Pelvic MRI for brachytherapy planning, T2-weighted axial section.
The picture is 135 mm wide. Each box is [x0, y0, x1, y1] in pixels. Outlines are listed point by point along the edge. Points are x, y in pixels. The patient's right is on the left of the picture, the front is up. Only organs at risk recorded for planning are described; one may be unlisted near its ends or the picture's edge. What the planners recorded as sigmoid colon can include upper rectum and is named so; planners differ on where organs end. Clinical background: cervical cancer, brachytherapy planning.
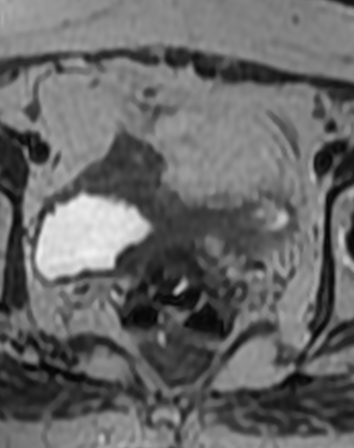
The bladder measures 10.1 x 5.8 cm (width x depth). The rectum measures 2.7 x 1.7 cm (width x depth). A gap of 29 mm separates the bladder from the rectum on this image.
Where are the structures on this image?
Bladder: outline 122,130 161,156 165,177 187,200 234,204 277,195 294,208 294,228 255,253 202,234 173,234 138,249 105,275 42,275 33,234 44,204 58,187 101,163.
The rectum occupies outline 150,339 202,347 210,353 212,362 191,378 175,382 158,374 144,357 142,347.